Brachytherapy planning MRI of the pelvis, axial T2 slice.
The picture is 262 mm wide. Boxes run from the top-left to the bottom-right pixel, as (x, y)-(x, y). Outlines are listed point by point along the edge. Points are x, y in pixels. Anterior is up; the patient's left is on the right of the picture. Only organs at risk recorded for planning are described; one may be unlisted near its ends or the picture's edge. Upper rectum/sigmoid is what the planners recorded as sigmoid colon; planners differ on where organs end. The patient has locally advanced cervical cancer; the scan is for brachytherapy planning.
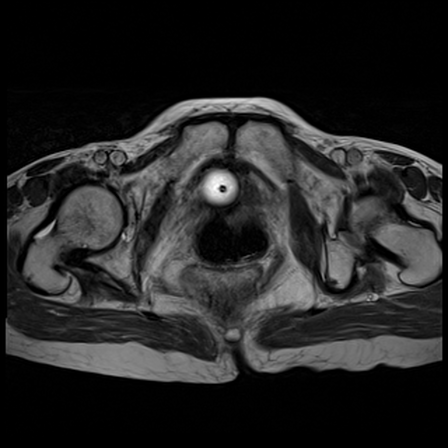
This image is taken about 1.5 cm caudal to the center of the femoral heads.
The urinary bladder is seen at outline (216, 156) (251, 165) (251, 179) (237, 193) (235, 199) (227, 203) (184, 199) (182, 189) (185, 182) (206, 161).
The rectum occupies outline (192, 265) (217, 270) (241, 270) (252, 265) (259, 265) (263, 273) (255, 287) (244, 297) (227, 307) (219, 307) (184, 293) (182, 275).